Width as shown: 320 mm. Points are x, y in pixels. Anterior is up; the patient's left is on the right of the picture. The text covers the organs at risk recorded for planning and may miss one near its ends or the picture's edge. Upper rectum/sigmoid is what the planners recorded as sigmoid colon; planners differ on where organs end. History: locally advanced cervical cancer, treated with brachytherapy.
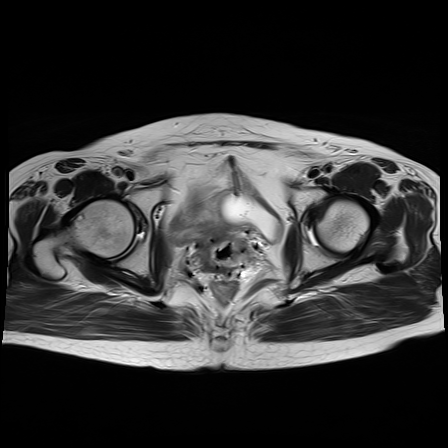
Pelvic MRI for brachytherapy planning, axial T2-weighted image.
Level: about 0.5 cm caudal to the center of the femoral heads. Organs at risk on this image: the urinary bladder, the rectum and the left femoral head. The urinary bladder is 82 x 66 mm in width and depth on this image. The rectum is 21 x 18 mm in width and depth here.
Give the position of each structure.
The urinary bladder lies at (227, 198).
The rectum is seen at (223, 290).
Left femoral head: (344, 223).